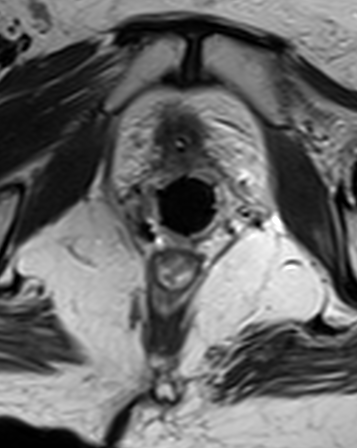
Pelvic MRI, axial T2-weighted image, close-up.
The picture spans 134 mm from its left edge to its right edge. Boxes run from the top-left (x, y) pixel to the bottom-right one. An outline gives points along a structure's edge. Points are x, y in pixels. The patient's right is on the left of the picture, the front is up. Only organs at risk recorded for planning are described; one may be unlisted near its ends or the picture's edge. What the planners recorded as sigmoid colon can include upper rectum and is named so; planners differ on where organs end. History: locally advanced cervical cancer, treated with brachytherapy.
This slice includes the rectum. The rectum is 1.7 x 1.6 cm in width and depth here.
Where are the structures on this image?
The rectum lies at box (155, 248) to (199, 290).